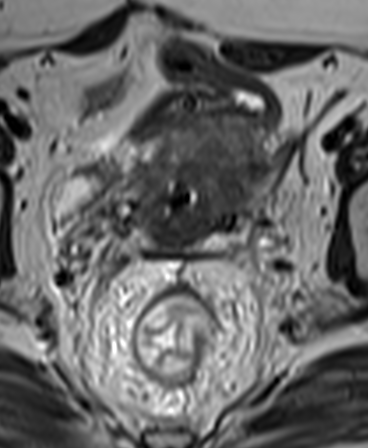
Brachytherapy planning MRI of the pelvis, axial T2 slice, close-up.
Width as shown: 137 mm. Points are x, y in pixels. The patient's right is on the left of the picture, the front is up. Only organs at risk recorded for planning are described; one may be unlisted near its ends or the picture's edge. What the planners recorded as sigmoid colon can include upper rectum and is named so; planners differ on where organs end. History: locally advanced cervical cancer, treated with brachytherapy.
The bladder measures 87 x 72 mm (width x depth). The rectum measures 32 x 41 mm (width x depth).
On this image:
- Bladder: (195, 79)
- Rectum: (170, 332)